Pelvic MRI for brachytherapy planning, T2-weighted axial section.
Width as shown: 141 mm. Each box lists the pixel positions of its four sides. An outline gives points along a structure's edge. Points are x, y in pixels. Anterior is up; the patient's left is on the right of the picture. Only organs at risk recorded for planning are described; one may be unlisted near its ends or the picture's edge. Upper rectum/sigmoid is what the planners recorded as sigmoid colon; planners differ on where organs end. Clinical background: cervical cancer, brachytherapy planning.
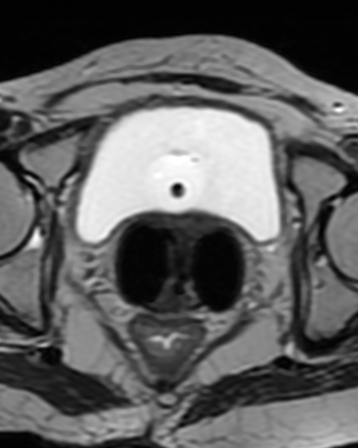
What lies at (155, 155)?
Bladder.
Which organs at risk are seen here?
This slice includes the bladder and the rectum.
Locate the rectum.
Box left=131, top=314, right=204, bottom=372.
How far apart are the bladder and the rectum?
The bladder and the rectum lie 34 mm apart at their closest.
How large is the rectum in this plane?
The rectum is 29 x 23 mm in width and depth here.